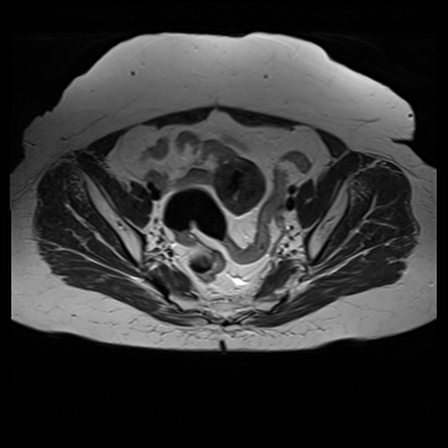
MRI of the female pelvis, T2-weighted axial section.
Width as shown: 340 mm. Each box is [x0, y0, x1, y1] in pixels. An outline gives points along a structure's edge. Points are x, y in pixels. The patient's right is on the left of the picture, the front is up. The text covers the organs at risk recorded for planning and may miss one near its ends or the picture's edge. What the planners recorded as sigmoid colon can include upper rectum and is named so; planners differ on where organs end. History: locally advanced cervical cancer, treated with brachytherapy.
Level: about 5.5 cm cranial to the center of the femoral heads. The upper rectum/sigmoid colon is seen to the patient's right of the midline.
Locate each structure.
The upper rectum/sigmoid colon is seen at box [171, 230, 224, 280].